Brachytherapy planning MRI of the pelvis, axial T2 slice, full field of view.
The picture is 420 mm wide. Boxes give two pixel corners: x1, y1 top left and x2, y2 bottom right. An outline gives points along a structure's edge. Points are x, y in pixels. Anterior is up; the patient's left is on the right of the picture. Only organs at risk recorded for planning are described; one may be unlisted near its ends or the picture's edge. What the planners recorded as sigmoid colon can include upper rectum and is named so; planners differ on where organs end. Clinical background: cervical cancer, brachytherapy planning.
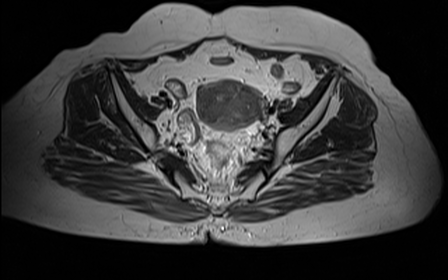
The slice passes about 5 cm above the center of the femoral heads. Organs at risk on this image: the upper rectum/sigmoid. This slice cuts the upper rectum/sigmoid in two places.
The upper rectum/sigmoid (part 1) lies at box x1=179 y1=109 x2=199 y2=143.
The upper rectum/sigmoid (part 2) occupies box x1=207 y1=140 x2=229 y2=167.